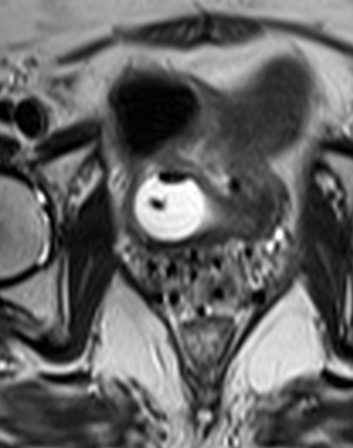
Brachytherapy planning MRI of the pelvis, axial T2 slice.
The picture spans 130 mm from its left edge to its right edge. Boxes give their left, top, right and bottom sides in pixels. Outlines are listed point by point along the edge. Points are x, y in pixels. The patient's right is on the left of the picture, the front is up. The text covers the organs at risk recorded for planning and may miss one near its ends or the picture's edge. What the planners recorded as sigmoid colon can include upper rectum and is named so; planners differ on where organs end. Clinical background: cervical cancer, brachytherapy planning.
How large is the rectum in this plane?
The rectum is 20 x 19 mm in width and depth here.
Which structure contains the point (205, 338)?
Rectum.
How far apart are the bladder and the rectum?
A gap of 28 mm separates the urinary bladder from the rectum on this image.
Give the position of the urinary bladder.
Box left=102, top=68, right=285, bottom=244.
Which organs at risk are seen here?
Organs at risk on this slice: the urinary bladder and the rectum.